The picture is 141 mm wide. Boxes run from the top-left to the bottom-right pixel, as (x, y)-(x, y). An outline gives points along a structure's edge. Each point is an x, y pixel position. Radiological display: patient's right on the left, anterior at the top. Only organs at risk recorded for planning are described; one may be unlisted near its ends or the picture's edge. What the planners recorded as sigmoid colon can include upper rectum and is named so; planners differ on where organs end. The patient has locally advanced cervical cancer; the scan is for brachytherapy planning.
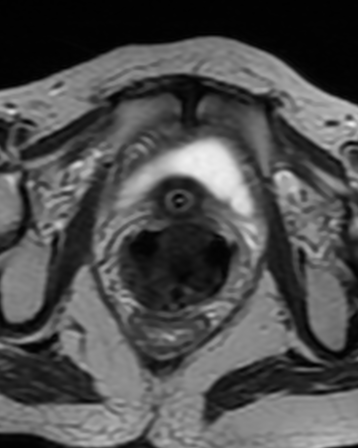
Pelvic MRI for brachytherapy planning, axial T2 slice, magnified view.
The urinary bladder is 56 x 35 mm in width and depth on this image. The rectum measures 31 x 14 mm (width x depth).
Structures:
- Urinary bladder: box (113, 129)-(254, 217)
- Rectum: box (131, 315)-(208, 351)